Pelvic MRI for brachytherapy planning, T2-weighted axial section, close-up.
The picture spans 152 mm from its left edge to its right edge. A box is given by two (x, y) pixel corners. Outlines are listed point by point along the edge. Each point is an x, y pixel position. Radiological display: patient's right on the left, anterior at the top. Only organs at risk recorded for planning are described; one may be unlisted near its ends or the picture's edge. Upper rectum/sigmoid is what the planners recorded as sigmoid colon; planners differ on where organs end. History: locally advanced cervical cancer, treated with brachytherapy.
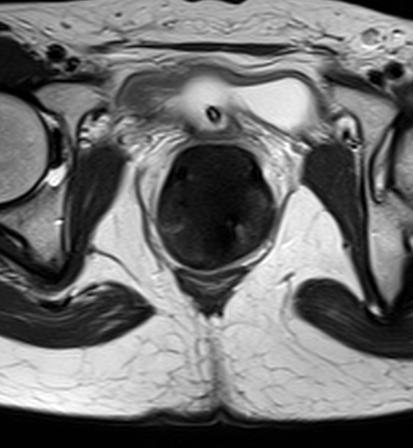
This slice includes the bladder and the rectum. The rectum measures 2.6 x 1.3 cm (width x depth).
Bladder: outline (184, 63) (219, 65) (240, 74) (264, 70) (299, 72) (320, 91) (323, 113) (301, 137) (292, 137) (245, 111) (236, 111) (221, 130) (197, 130) (176, 115) (139, 113) (119, 104) (117, 89) (128, 76) (173, 70).
The rectum lies at outline (234, 266) (240, 266) (245, 275) (223, 294) (212, 299) (193, 297) (176, 279) (176, 273) (180, 269) (184, 269) (193, 277) (219, 277).